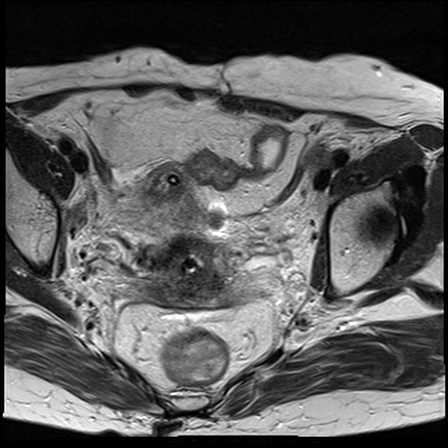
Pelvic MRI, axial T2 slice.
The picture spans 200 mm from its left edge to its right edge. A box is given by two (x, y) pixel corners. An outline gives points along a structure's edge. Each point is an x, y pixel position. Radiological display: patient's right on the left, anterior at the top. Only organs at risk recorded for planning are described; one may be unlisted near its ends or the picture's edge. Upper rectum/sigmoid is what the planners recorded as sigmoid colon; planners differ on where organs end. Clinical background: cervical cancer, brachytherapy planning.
This image is taken about 2 cm above the center of the femoral heads. The urinary bladder measures 26 x 21 mm (width x depth). The rectum is 28 x 25 mm in width and depth here.
Positions:
- Urinary bladder: outline (168, 164) (181, 168) (191, 181) (191, 193) (186, 202) (177, 205) (165, 200) (146, 200) (143, 207) (136, 207) (133, 196) (137, 182)
- Rectum: outline (193, 328) (203, 329) (224, 343) (226, 368) (220, 377) (209, 382) (181, 382) (170, 374) (165, 364) (171, 339)